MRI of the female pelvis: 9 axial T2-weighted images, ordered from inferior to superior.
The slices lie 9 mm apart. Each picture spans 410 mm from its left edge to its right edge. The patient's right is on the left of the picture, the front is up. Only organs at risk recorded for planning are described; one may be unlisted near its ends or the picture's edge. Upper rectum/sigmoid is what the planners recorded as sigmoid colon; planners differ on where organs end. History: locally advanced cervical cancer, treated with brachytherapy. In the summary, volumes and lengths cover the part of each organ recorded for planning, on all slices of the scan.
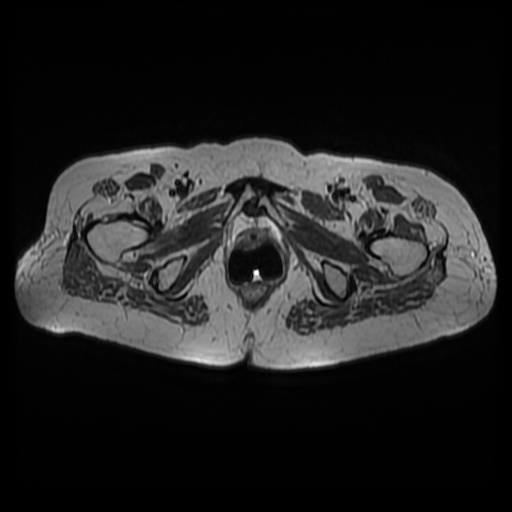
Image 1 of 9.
The slice passes about 2.5 cm below the center of the femoral heads. Organs at risk on this slice: the rectum.
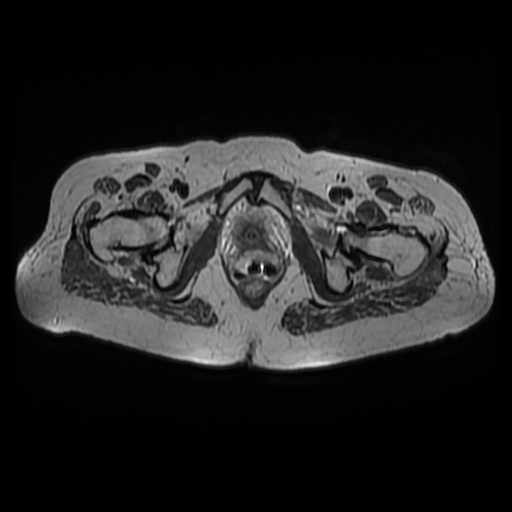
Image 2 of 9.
This image is taken about 1.5 cm caudal to the center of the femoral heads. Organs at risk on this slice: the rectum.
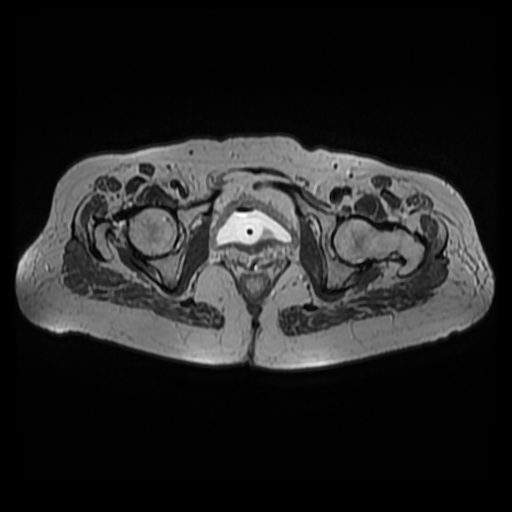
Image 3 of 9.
Level: about 1 cm below the center of the femoral heads. This slice includes the bladder and the rectum.
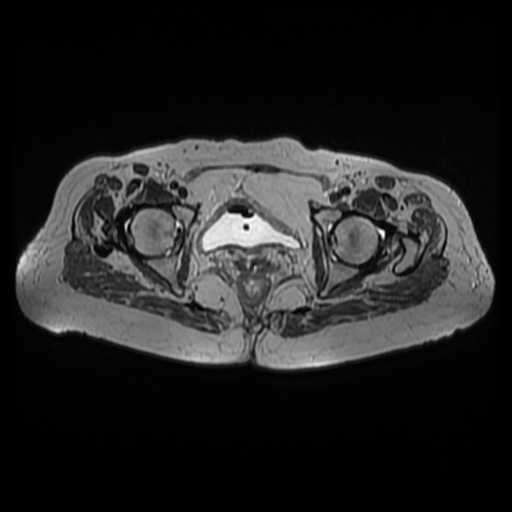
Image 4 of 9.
The slice passes near the center of the femoral heads. This slice includes the bladder, the rectum and both femoral heads. The bladder is 8.4 x 4.6 cm in width and depth on this image. In this plane the right femoral head is 4.2 cm across and the left 4.1 cm.
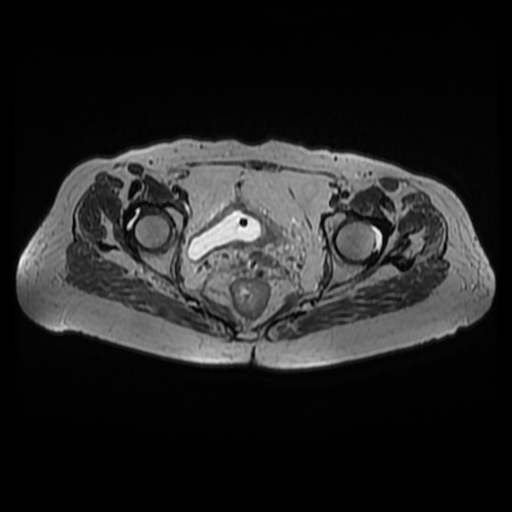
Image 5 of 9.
Level: about 1 cm cranial to the center of the femoral heads. Organs at risk on this image: the bladder, the rectum and both femoral heads.
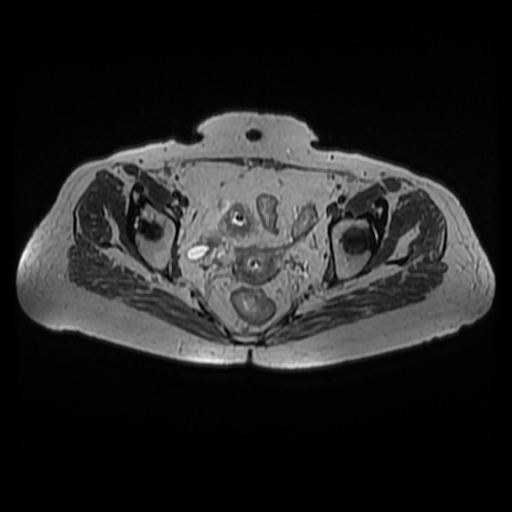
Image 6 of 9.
Level: about 2 cm above the center of the femoral heads. This slice includes the bladder and the rectum.
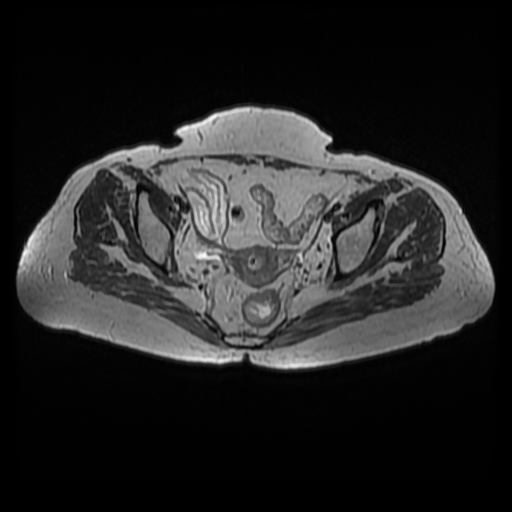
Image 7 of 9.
Level: about 3 cm above the center of the femoral heads. Organs at risk on this slice: the bladder and the rectum. The rectum measures 3.3 x 2.9 cm (width x depth).
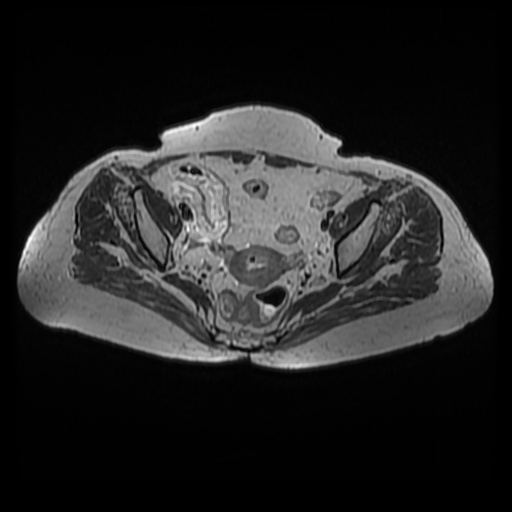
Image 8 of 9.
The slice passes about 3.5 cm cranial to the center of the femoral heads. Organs at risk on this image: the upper rectum/sigmoid colon. The upper rectum/sigmoid colon lies across the midline.
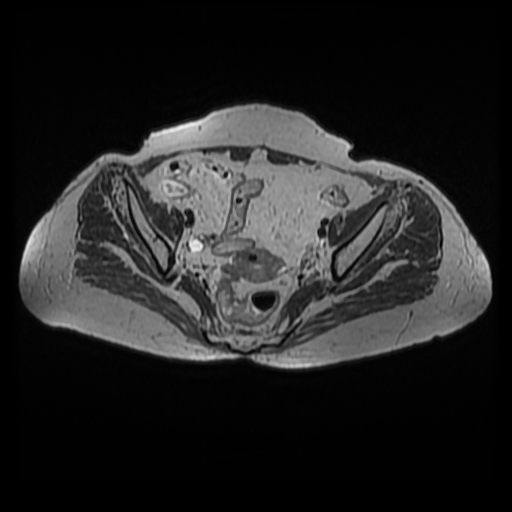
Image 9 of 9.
This image is taken about 4.5 cm cranial to the center of the femoral heads. Organs at risk on this image: the upper rectum/sigmoid colon. The upper rectum/sigmoid colon lies across the midline.
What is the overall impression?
Bladder, as recorded: about 69 mL, 4.5 cm tall. The recorded part of the rectum is 6.3 cm tall, about 33 mL. The recorded part of the upper rectum/sigmoid colon is 1.8 cm tall, about 21 mL. The rectum is deepest on image 5 (34 mm front to back). The femoral heads are widest near image 4.